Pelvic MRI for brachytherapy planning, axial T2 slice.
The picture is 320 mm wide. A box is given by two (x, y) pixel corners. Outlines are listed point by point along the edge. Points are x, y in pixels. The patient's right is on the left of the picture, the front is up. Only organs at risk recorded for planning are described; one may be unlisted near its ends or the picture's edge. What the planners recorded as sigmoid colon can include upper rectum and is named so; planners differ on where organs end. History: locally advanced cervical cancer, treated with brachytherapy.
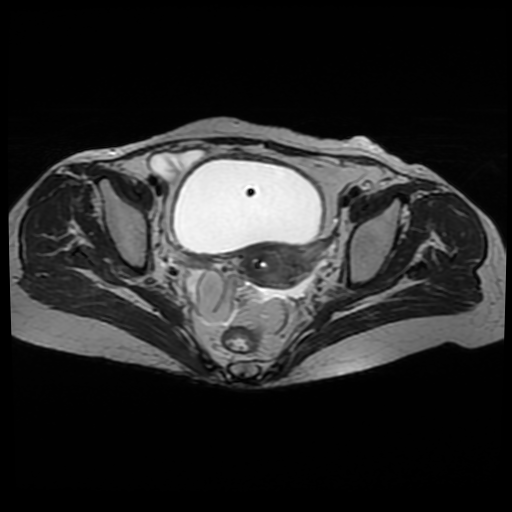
The slice passes about 3 cm cranial to the center of the femoral heads. This slice includes the urinary bladder and the rectum. The urinary bladder is 98 x 65 mm in width and depth on this image.
The urinary bladder is seen at box (169, 152)-(324, 255).
The rectum is seen at box (222, 326)-(259, 353).